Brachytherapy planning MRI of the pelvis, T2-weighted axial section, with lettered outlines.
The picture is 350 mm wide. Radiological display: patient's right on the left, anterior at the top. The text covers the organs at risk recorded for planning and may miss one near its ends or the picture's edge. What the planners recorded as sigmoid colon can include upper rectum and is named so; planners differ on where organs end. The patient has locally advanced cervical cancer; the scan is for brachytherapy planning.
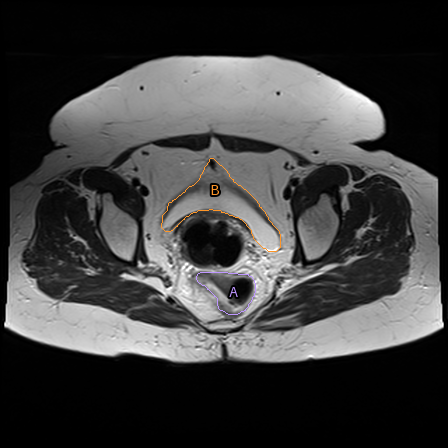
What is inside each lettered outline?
A: rectum
B: bladder
The slice passes about 3 cm above the center of the femoral heads.